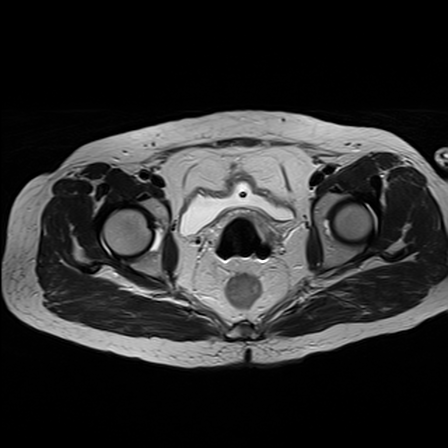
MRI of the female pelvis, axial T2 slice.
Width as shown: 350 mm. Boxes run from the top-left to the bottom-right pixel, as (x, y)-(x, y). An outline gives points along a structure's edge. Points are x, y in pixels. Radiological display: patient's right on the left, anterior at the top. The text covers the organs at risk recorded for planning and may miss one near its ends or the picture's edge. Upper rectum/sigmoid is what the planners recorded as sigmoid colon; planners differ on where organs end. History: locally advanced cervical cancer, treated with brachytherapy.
The slice passes about 1.5 cm above the center of the femoral heads. The rectum measures 31 x 30 mm (width x depth).
The bladder occupies outline (234, 164) (238, 164) (259, 189) (291, 207) (296, 216) (290, 221) (282, 221) (249, 207) (235, 207) (213, 219) (195, 234) (182, 235) (179, 233) (179, 217) (185, 199) (198, 186) (224, 191) (227, 186) (226, 178).
The rectum lies at box (224, 273)-(262, 310).
The right femoral head occupies box (104, 207)-(154, 255).
The left femoral head is seen at box (335, 200)-(371, 240).